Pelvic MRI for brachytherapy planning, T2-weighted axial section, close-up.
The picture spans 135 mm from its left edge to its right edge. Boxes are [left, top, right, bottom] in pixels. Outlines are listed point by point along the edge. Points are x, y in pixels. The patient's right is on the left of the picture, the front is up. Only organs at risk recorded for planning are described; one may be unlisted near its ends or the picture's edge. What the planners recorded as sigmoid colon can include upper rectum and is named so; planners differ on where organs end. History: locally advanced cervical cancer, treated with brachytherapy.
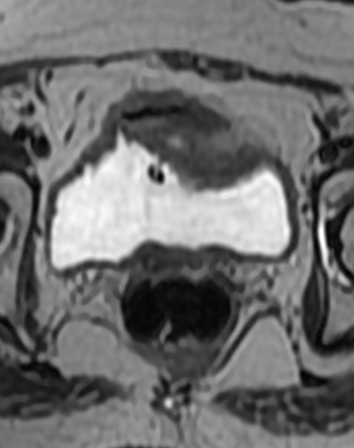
The bladder measures 9.5 x 6.8 cm (width x depth). The rectum measures 2.7 x 1.2 cm (width x depth). The bladder and the rectum lie 33 mm apart at their closest.
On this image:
- Bladder: outline 126,93 195,97 226,120 226,132 200,136 210,158 245,146 280,150 294,183 290,247 273,259 247,259 226,249 150,243 117,263 50,267 46,218 52,191 99,134 107,107
- Rectum: outline 148,343 161,343 183,351 208,351 212,360 204,370 197,372 171,372 154,368 142,357 142,349